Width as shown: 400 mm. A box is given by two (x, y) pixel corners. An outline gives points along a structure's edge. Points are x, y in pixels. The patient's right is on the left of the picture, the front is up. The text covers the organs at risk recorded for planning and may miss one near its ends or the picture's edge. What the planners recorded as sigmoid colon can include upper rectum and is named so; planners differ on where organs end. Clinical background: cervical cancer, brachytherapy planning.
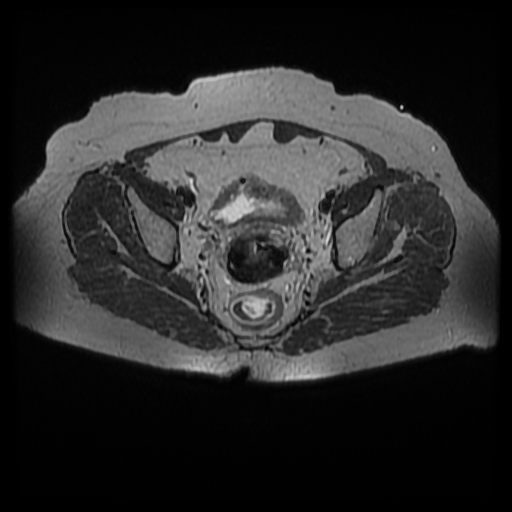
Pelvic MRI, axial T2 slice, whole slice.
The slice passes about 3 cm above the center of the femoral heads. The urinary bladder measures 75 x 41 mm (width x depth). The rectum measures 43 x 32 mm (width x depth).
[{"name": "urinary bladder", "at": "box (209, 175)-(304, 226)"}, {"name": "rectum", "at": "box (228, 289)-(282, 329)"}]